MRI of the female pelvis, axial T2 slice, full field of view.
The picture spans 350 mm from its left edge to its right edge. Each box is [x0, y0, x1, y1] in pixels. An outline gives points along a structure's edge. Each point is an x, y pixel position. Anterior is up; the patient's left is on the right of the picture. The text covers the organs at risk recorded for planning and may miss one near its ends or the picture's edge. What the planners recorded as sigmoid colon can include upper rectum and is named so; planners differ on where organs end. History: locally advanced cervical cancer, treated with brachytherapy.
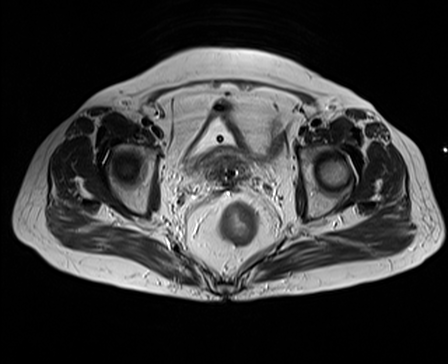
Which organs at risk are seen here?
Organs at risk on this image: the urinary bladder, the rectum and the left femoral head.
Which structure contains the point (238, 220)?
Rectum.
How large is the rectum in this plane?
The rectum is 2.6 x 3.4 cm in width and depth here.
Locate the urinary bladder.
Outline 220,97 231,104 228,115 241,135 247,150 241,153 227,146 213,147 200,157 189,172 185,172 181,168 181,160 206,122 213,104.
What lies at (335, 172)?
Left femoral head.
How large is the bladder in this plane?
The urinary bladder is 5.3 x 6.0 cm in width and depth on this image.